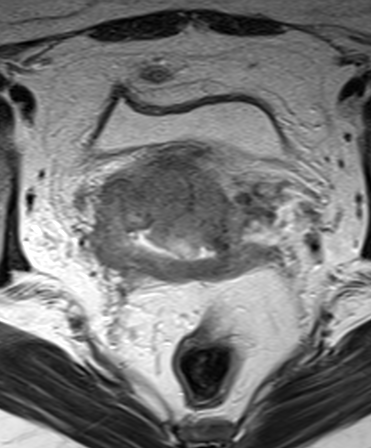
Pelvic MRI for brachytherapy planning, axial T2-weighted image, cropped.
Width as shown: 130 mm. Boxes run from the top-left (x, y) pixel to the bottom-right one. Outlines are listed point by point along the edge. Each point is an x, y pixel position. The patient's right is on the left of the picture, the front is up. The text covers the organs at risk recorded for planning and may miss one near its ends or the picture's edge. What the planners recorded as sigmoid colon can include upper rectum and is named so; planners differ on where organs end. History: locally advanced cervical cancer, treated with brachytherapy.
The rectum is 26 x 29 mm in width and depth here.
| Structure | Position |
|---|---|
| bladder | outline 118,86 140,104 243,93 267,104 270,118 295,145 297,154 281,161 261,159 218,140 154,142 95,154 90,142 |
| rectum | outline 192,327 208,327 218,338 240,343 243,352 242,365 224,399 206,408 195,408 184,402 181,385 172,372 170,351 177,338 |